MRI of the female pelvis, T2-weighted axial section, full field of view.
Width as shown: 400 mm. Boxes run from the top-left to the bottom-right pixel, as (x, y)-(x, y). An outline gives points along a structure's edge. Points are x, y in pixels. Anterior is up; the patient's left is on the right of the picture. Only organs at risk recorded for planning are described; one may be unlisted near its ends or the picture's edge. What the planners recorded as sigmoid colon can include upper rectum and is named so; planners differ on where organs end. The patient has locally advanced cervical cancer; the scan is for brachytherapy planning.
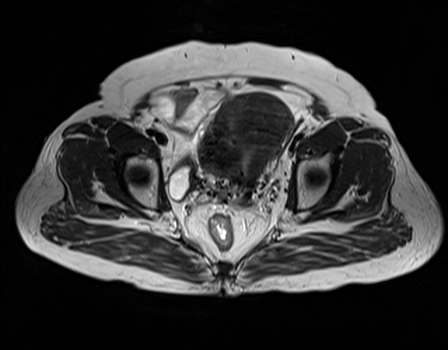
The slice passes about 2 cm cranial to the center of the femoral heads. Organs at risk on this image: the urinary bladder and the rectum.
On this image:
- Urinary bladder: box (167, 154)-(206, 201)
- Rectum: box (210, 213)-(231, 251)